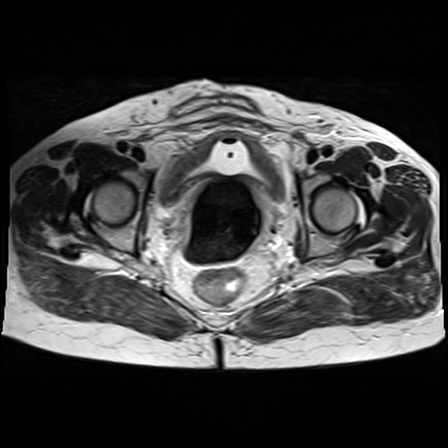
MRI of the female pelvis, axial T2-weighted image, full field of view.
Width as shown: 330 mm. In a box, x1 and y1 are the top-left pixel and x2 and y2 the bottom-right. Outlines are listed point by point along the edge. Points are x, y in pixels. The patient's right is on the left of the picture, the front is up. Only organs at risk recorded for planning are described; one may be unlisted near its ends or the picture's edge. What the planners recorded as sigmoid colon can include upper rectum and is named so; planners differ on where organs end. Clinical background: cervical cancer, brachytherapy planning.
This image is taken about 1 cm cranial to the center of the femoral heads. Organs at risk on this image: the bladder, the rectum and both femoral heads. The rectum is 40 x 28 mm in width and depth here. A gap of 54 mm separates the bladder from the rectum on this image.
[{"name": "bladder", "at": "outline 227,129 254,139 265,150 286,186 284,199 273,199 247,174 231,177 207,172 193,179 174,203 160,203 161,184 177,158 212,133"}, {"name": "rectum", "at": "outline 207,268 238,268 241,269 245,275 244,290 237,298 226,304 209,303 198,296 192,286 195,276"}, {"name": "right femoral head", "at": "outline 112,182 119,182 129,186 133,192 133,203 123,219 118,221 105,221 100,219 95,209 95,195 101,185"}, {"name": "left femoral head", "at": "outline 325,189 340,189 346,192 354,205 353,219 340,230 329,230 321,226 314,216 315,198 318,192"}]